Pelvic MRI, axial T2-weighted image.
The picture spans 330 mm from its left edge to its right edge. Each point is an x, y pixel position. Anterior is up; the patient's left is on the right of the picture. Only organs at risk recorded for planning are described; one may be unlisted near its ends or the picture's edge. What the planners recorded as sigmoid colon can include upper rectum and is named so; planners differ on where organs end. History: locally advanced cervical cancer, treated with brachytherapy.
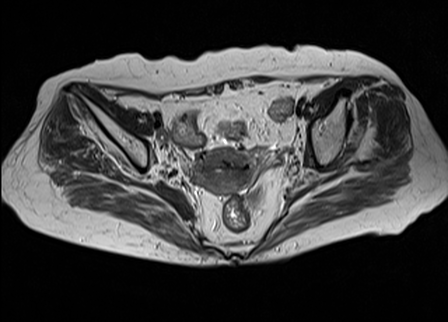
Level: about 2.5 cm above the center of the femoral heads. The rectum is 19 x 27 mm in width and depth here.
The rectum is seen at (235, 217).